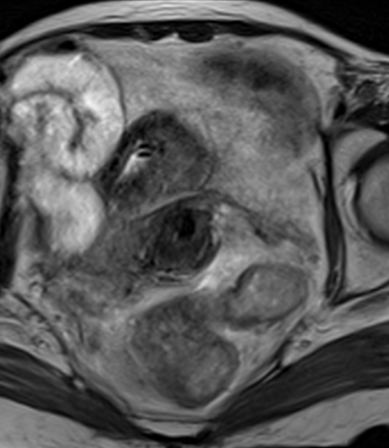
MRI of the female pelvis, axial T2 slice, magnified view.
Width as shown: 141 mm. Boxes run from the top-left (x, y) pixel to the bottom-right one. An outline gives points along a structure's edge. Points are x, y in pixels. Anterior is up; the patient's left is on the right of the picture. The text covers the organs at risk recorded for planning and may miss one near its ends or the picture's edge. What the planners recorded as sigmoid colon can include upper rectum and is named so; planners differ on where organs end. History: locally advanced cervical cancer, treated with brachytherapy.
The bladder is 38 x 34 mm in width and depth on this image. The upper rectum/sigmoid lies across the midline.
Bladder: outline 156,111 172,111 181,120 204,159 201,177 159,197 131,204 109,199 102,192 104,168 136,127.
The upper rectum/sigmoid lies at outline 247,267 294,269 305,292 276,314 201,321 235,348 233,371 208,398 177,400 156,389 127,355 134,314 168,292 233,285.